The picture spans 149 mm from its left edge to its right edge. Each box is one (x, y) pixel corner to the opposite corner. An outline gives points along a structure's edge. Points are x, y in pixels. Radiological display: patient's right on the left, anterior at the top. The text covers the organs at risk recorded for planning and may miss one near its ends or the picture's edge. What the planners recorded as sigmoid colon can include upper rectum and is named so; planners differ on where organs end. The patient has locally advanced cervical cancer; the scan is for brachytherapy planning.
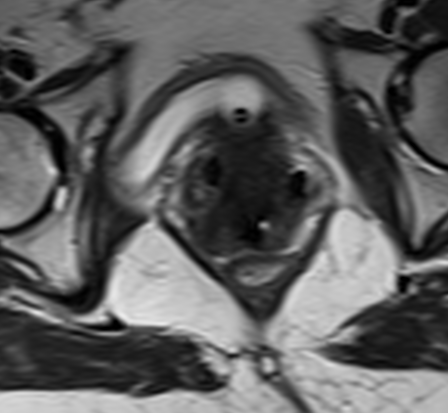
Brachytherapy planning MRI of the pelvis, axial T2 slice, magnified view.
Organs at risk on this image: the bladder and the rectum. The rectum measures 27 x 19 mm (width x depth). A gap of 36 mm separates the bladder from the rectum on this image.
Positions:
- Bladder: outline 212,57 262,63 290,85 299,103 296,113 262,116 252,122 225,122 200,113 156,178 138,193 128,190 113,172 116,144 178,72
- Rectum: outline 287,252 299,256 302,268 299,274 283,283 274,299 265,305 256,305 240,296 225,271 228,262 234,259 243,262 252,259 277,259